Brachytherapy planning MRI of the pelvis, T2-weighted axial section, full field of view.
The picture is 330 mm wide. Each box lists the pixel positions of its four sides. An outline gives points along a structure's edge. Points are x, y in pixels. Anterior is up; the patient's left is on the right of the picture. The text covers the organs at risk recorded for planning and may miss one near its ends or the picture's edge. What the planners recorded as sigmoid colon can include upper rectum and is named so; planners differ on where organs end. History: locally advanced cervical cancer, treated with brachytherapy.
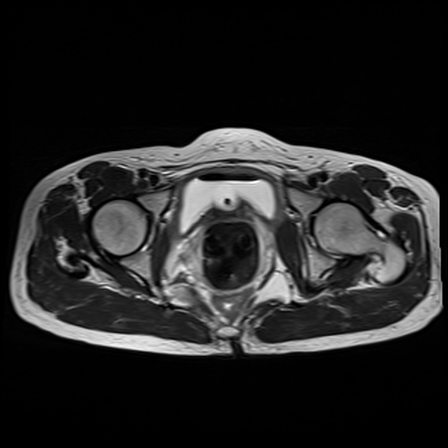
This image is taken near the widest part of the femoral heads. Organs at risk on this image: the bladder, the rectum and the right femoral head. The bladder is 7.7 x 5.1 cm in width and depth on this image. The bladder and the rectum lie 50 mm apart at their closest.
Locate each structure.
Bladder: outline (207, 168) (248, 168) (268, 174) (279, 189) (279, 212) (272, 219) (263, 219) (244, 203) (230, 210) (217, 209) (178, 235) (175, 213) (179, 193) (189, 178).
The rectum lies at outline (245, 287) (249, 287) (251, 293) (240, 307) (235, 317) (233, 319) (230, 319) (226, 314) (221, 312) (216, 307) (213, 297) (226, 294) (237, 294).
The right femoral head occupies outline (114, 202) (132, 203) (144, 214) (147, 220) (147, 230) (142, 244) (129, 252) (109, 251) (94, 234) (94, 220) (97, 214).